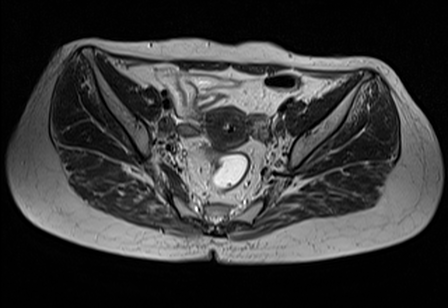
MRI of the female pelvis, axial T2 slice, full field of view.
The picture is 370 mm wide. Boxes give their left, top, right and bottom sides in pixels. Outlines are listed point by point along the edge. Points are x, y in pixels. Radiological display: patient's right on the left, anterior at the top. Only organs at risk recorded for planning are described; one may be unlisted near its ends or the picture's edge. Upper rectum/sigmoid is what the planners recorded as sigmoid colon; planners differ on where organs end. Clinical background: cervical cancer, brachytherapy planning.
This image is taken about 5.5 cm above the center of the femoral heads. This slice includes the upper rectum/sigmoid colon. The upper rectum/sigmoid colon lies across the midline.
The upper rectum/sigmoid colon lies at outline (207, 146) (217, 151) (242, 153) (247, 156) (247, 167) (242, 175) (228, 188) (217, 188) (210, 181) (210, 172) (216, 164) (207, 157).